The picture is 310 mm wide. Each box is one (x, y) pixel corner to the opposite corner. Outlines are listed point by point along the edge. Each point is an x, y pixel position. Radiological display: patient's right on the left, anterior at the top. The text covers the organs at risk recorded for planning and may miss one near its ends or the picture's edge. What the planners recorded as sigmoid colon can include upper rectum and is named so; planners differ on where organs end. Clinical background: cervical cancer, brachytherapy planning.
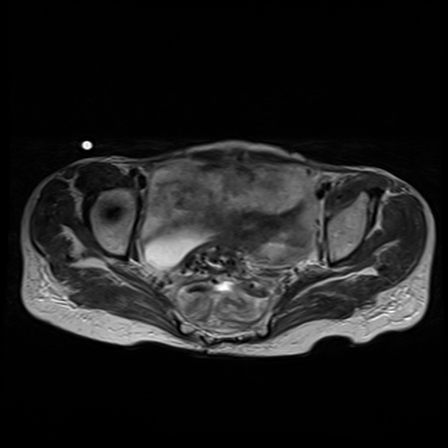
Brachytherapy planning MRI of the pelvis, T2-weighted axial section, full field of view.
Level: about 2.5 cm above the center of the femoral heads. The urinary bladder measures 54 x 33 mm (width x depth). The upper rectum/sigmoid is seen across the midline.
Positions:
- Urinary bladder: outline 172,224 206,224 214,227 219,235 199,245 174,268 161,270 144,262 142,248 146,238
- Upper rectum/sigmoid: outline 210,279 233,279 263,289 270,296 269,305 252,322 212,317 195,321 182,318 174,304 178,289 185,283